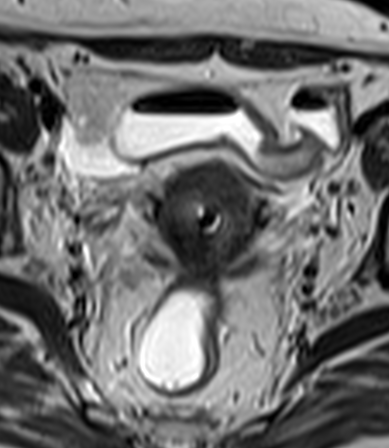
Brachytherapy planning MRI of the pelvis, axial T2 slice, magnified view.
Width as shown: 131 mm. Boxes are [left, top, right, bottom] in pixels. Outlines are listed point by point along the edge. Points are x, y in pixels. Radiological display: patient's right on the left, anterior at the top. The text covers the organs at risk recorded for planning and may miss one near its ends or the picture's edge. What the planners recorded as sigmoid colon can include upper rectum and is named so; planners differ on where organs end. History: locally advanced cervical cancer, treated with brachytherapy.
Organs at risk on this image: the rectum. The rectum is 2.8 x 4.0 cm in width and depth here.
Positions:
- Rectum: box [141, 275, 222, 394]